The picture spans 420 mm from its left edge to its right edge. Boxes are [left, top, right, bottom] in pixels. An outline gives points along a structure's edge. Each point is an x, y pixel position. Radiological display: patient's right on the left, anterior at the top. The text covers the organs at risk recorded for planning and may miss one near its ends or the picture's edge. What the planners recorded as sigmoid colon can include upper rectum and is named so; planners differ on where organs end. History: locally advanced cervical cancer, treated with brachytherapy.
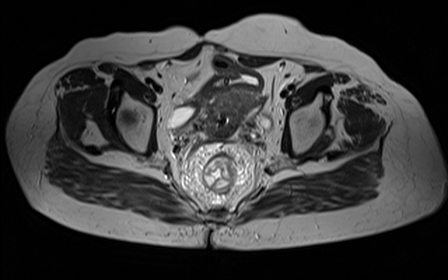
Pelvic MRI, T2-weighted axial section.
The slice passes about 2 cm above the center of the femoral heads. The bladder measures 91 x 74 mm (width x depth).
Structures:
- Bladder: outline 214,55 220,55 240,66 252,69 263,79 262,88 258,91 247,84 223,86 212,91 178,130 171,132 168,129 168,119 172,111 178,105 189,101 210,79 213,73 210,62
- Rectum: box [203, 151, 237, 194]